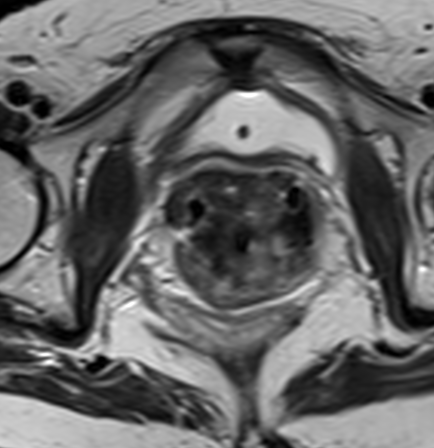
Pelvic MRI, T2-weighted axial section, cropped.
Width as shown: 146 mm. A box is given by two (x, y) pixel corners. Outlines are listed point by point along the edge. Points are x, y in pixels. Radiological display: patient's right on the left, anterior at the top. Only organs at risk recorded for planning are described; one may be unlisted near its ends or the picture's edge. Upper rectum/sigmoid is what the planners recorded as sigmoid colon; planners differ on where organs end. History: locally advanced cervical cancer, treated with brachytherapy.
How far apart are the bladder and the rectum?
The bladder and the rectum lie 44 mm apart at their closest.
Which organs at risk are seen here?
This slice includes the bladder and the rectum.
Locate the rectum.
Outline (284, 302) (290, 305) (290, 311) (259, 339) (247, 345) (228, 345) (225, 342) (216, 342) (191, 330) (170, 311) (173, 305) (188, 305) (207, 317) (216, 317) (219, 321) (241, 321) (244, 317) (262, 314).
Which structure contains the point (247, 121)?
Bladder.
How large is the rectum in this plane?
The rectum is 41 x 15 mm in width and depth here.